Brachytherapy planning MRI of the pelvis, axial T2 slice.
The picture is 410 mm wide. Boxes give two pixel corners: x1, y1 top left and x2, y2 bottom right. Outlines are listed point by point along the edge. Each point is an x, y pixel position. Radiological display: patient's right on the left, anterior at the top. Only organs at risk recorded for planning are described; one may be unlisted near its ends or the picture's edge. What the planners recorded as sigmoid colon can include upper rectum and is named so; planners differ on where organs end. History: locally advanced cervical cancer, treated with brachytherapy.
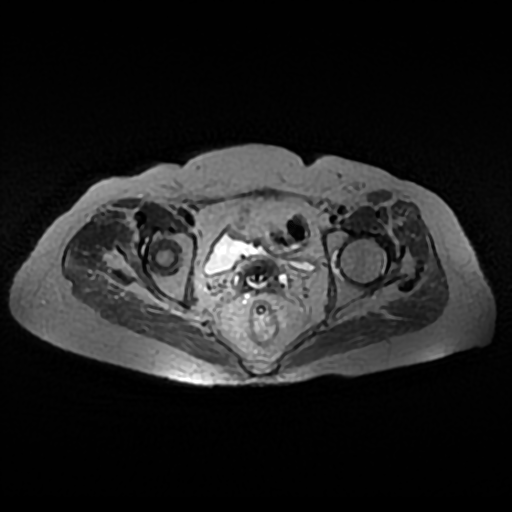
The slice passes about 1 cm above the center of the femoral heads. Organs at risk on this slice: the bladder, the rectum and both femoral heads. The bladder and the rectum lie 31 mm apart at their closest.
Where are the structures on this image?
The bladder lies at outline 292,215 304,216 309,224 309,235 306,243 292,256 315,260 315,269 308,272 300,272 275,258 249,256 226,273 218,275 204,274 203,265 210,248 226,225 231,225 233,229 237,229 246,236 259,236 271,231.
The rectum is seen at outline 256,300 270,303 277,320 274,336 262,344 256,343 251,337 251,305.
The right femoral head lies at outline 165,249 170,249 175,254 175,262 171,266 160,266 156,264 155,262 156,253 160,250.
Left femoral head: outline 361,238 373,238 383,249 381,272 372,280 354,280 343,272 339,264 344,248.